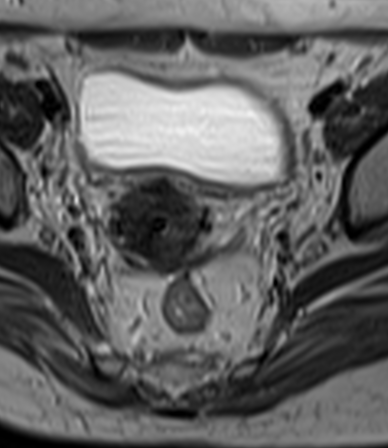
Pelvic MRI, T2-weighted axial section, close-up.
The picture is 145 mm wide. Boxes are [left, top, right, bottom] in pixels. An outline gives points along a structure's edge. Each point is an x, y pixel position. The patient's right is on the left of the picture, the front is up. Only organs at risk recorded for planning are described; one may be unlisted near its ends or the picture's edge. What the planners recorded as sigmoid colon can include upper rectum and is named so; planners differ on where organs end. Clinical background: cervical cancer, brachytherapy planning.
This slice includes the bladder and the rectum. The bladder is 8.3 x 4.8 cm in width and depth on this image. The rectum is 1.6 x 2.2 cm in width and depth here.
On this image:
- Bladder: outline 92,66 157,79 245,82 291,125 291,177 278,187 229,190 164,167 112,170 92,164 76,141 79,86
- Rectum: outline 177,278 190,284 206,310 206,320 193,333 180,333 167,323 167,291